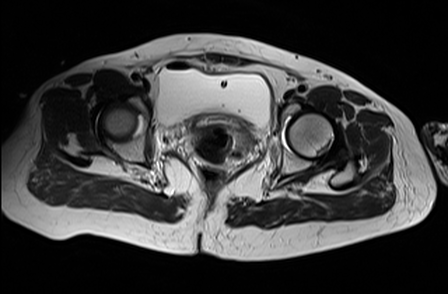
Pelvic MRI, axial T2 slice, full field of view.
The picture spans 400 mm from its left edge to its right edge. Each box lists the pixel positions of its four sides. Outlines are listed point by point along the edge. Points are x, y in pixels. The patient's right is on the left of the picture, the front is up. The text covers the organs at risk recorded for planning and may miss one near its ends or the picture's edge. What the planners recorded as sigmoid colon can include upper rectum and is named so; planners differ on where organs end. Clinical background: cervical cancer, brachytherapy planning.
This image is taken near the center of the femoral heads. Organs at risk on this slice: the bladder, the rectum and both femoral heads. The bladder is 106 x 60 mm in width and depth on this image. The rectum is 24 x 25 mm in width and depth here. The bladder and the rectum lie 39 mm apart at their closest.
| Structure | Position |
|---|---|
| bladder | outline (168, 62) (191, 63) (207, 72) (263, 74) (272, 88) (273, 118) (270, 126) (263, 128) (251, 119) (221, 111) (199, 112) (181, 125) (160, 123) (156, 115) (160, 69) |
| rectum | outline (202, 163) (207, 164) (209, 167) (214, 165) (221, 170) (223, 179) (220, 185) (213, 189) (207, 189) (200, 184) (198, 167) |
| right femoral head | outline (115, 107) (128, 107) (136, 115) (136, 129) (126, 139) (112, 137) (105, 130) (105, 118) |
| left femoral head | outline (301, 114) (324, 115) (333, 128) (331, 144) (317, 156) (304, 156) (296, 151) (290, 143) (289, 130) (293, 121) |